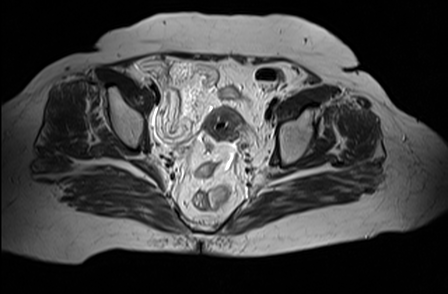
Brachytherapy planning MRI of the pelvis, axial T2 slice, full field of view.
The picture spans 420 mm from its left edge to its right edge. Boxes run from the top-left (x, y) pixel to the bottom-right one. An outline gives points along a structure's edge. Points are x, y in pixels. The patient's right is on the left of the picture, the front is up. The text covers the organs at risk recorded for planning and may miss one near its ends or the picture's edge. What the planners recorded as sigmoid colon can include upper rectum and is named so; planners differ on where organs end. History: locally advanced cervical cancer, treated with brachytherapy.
This image is taken about 3 cm above the center of the femoral heads. This slice cuts the upper rectum/sigmoid in two places.
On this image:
- Upper rectum/sigmoid (part 1): box (192, 186) to (229, 210)
- Upper rectum/sigmoid (part 2): box (196, 161) to (217, 177)